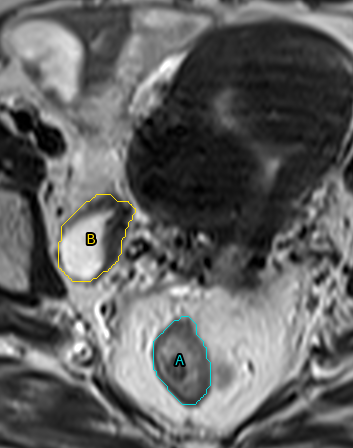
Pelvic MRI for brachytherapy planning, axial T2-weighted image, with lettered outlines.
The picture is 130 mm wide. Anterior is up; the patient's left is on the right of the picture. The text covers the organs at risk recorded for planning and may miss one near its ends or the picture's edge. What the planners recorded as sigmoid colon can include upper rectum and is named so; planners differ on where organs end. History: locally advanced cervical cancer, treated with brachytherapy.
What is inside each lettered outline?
A: rectum
B: urinary bladder
The rectum measures 21 x 32 mm (width x depth).